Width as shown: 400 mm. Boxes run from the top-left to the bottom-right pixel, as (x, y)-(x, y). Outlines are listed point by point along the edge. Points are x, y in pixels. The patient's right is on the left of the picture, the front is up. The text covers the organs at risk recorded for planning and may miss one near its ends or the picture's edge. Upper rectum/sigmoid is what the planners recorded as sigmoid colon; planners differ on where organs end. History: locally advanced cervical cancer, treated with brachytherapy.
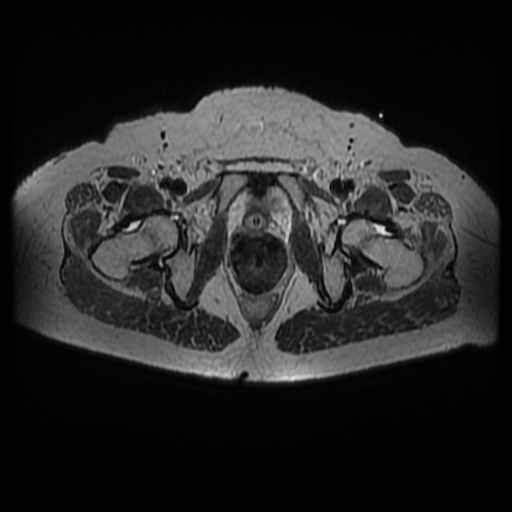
Brachytherapy planning MRI of the pelvis, T2-weighted axial section, full field of view.
Level: about 2 cm below the center of the femoral heads. The rectum measures 3.3 x 2.2 cm (width x depth).
The rectum lies at box (239, 294)-(280, 321).